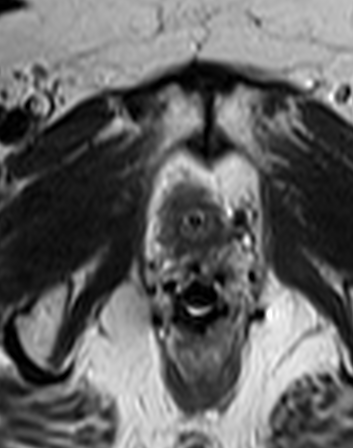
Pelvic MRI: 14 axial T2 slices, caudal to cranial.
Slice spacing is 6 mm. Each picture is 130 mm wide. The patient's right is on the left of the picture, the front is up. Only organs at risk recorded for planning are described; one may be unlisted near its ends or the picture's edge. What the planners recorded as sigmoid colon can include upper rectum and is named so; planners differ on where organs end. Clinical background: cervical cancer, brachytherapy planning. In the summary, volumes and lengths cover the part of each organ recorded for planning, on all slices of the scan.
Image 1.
Organs at risk on this image: the rectum. The rectum is 2.1 x 1.8 cm in width and depth here.
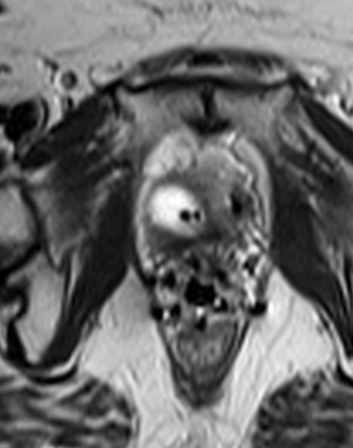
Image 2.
This slice includes the urinary bladder and the rectum.
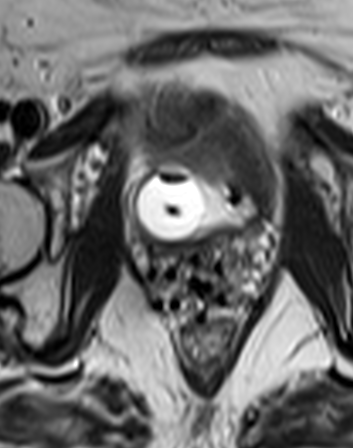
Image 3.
This slice includes the urinary bladder and the rectum.
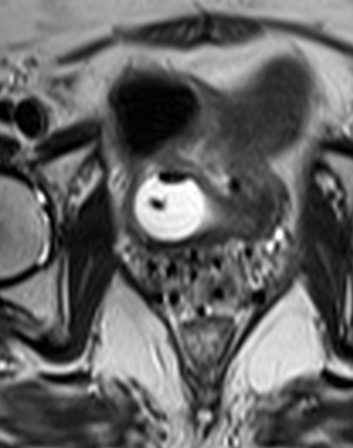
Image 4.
This slice includes the urinary bladder and the rectum. The urinary bladder is 6.8 x 6.5 cm in width and depth on this image. A gap of 28 mm separates the urinary bladder from the rectum on this image.
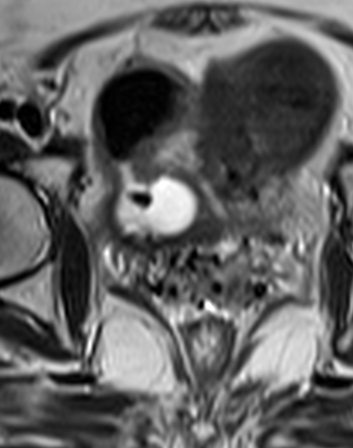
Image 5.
This slice includes the urinary bladder and the rectum. The urinary bladder measures 4.9 x 7.2 cm (width x depth). The rectum is 1.9 x 2.2 cm in width and depth here. A gap of 27 mm separates the urinary bladder from the rectum on this image.
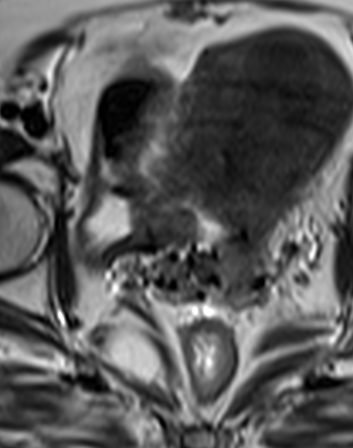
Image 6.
This slice includes the urinary bladder and the rectum. The urinary bladder measures 4.5 x 7.9 cm (width x depth). The rectum is 2.2 x 3.1 cm in width and depth here.
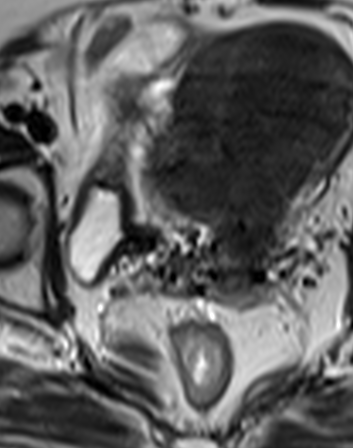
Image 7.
Organs at risk on this image: the urinary bladder and the rectum. The urinary bladder is 3.4 x 5.8 cm in width and depth on this image.
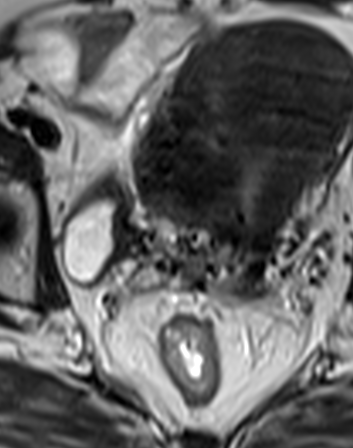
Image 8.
Organs at risk on this image: the urinary bladder and the rectum. The rectum measures 2.0 x 3.5 cm (width x depth).
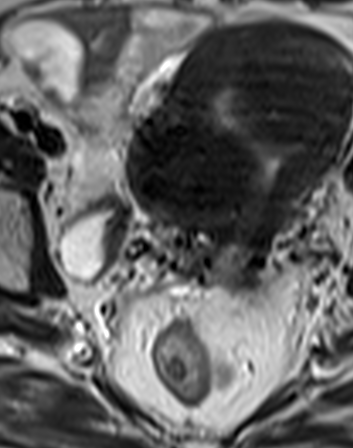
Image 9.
Organs at risk on this image: the urinary bladder and the rectum. The urinary bladder is 2.9 x 3.2 cm in width and depth on this image. The rectum is 2.1 x 3.2 cm in width and depth here.
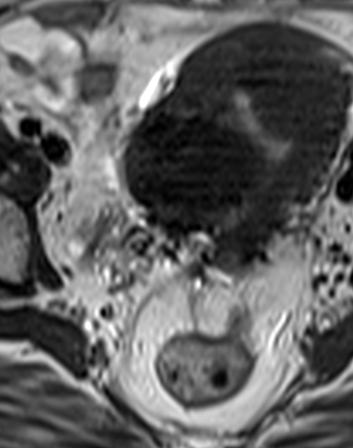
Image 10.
Organs at risk on this slice: the urinary bladder and the rectum. The rectum is 3.6 x 2.8 cm in width and depth here.
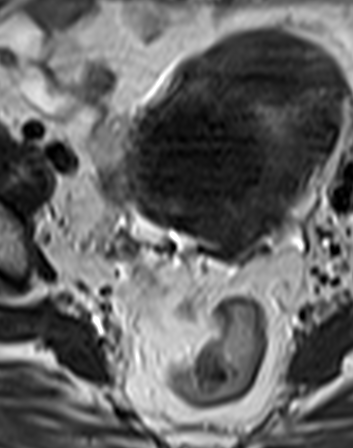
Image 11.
Organs at risk on this slice: the rectum. The rectum measures 3.9 x 4.1 cm (width x depth).
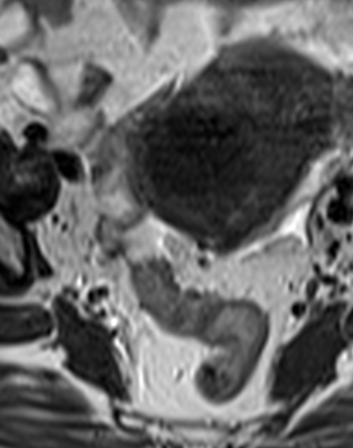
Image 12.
This slice includes the upper rectum/sigmoid colon. The upper rectum/sigmoid colon lies across the midline.
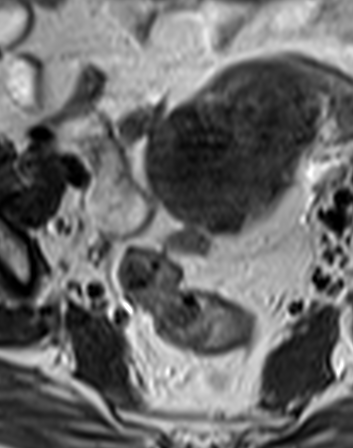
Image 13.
Organs at risk on this slice: the upper rectum/sigmoid colon. The upper rectum/sigmoid colon is seen across the midline.
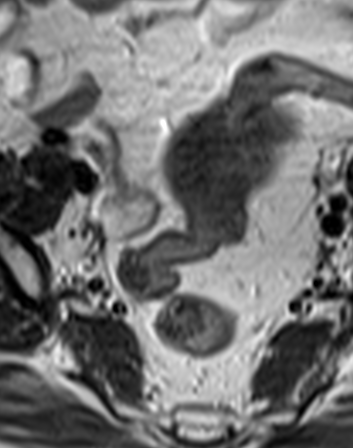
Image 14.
Organs at risk on this slice: the upper rectum/sigmoid colon. The upper rectum/sigmoid colon appears as two separate parts on this slice.
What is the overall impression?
The urinary bladder takes up about 83 mL and is 5.1 cm tall as recorded. Rectum, recorded part: about 30 mL over 6.3 cm. The recorded part of the upper rectum/sigmoid colon is 1.8 cm tall, about 22 mL. The rectum is deepest on image 11 (41 mm front to back).